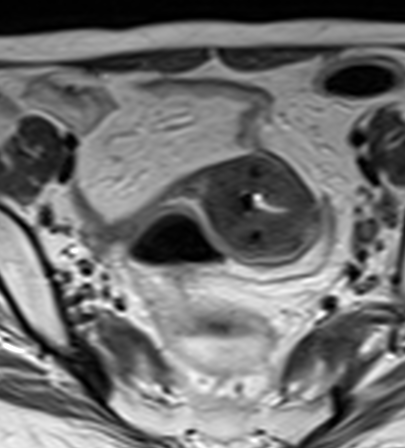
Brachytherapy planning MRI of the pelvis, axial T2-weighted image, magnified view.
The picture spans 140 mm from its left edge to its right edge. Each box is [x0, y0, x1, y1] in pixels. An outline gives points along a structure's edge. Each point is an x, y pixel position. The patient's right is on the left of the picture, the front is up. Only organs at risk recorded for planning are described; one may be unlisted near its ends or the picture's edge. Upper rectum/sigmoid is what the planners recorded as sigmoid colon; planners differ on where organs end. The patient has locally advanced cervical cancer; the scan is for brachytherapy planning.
This slice includes the upper rectum/sigmoid. The upper rectum/sigmoid lies across the midline.
Upper rectum/sigmoid: outline 165,201 198,216 231,261 234,296 275,323 273,353 261,365 222,374 189,362 129,287 123,275 126,237.